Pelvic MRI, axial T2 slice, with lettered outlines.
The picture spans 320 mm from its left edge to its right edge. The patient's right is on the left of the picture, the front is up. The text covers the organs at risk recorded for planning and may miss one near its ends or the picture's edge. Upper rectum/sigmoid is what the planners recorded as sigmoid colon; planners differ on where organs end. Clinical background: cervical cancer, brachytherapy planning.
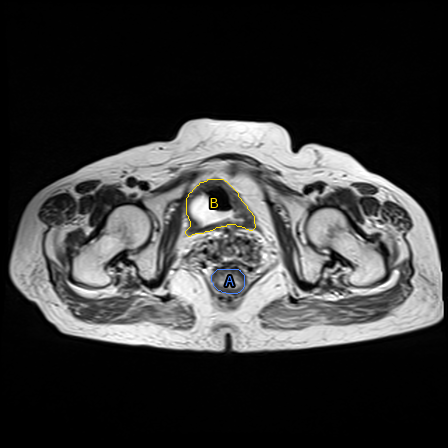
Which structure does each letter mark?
A: rectum
B: urinary bladder
Level: about 1 cm below the center of the femoral heads. The urinary bladder measures 5.1 x 4.1 cm (width x depth). The rectum is 2.4 x 1.8 cm in width and depth here. A gap of 28 mm separates the urinary bladder from the rectum on this image.